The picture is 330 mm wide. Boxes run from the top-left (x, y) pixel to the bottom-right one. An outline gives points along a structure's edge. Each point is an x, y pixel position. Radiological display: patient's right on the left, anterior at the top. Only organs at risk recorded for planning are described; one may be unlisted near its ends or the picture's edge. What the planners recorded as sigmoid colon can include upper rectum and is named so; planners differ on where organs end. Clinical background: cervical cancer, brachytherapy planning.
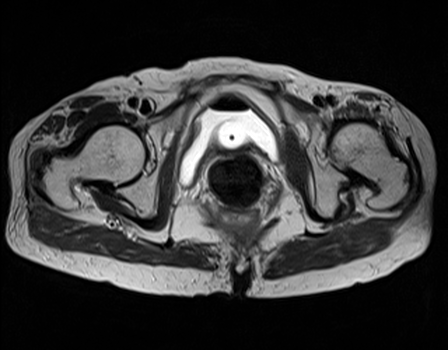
Brachytherapy planning MRI of the pelvis, T2-weighted axial section.
Level: about 1.5 cm caudal to the center of the femoral heads. The bladder is 7.5 x 7.0 cm in width and depth on this image. A gap of 28 mm separates the bladder from the rectum on this image.
The bladder lies at outline 221,93 244,95 270,121 279,137 279,160 273,163 254,144 216,147 202,160 195,181 189,186 182,186 178,182 178,163 191,122.
The rectum is seen at outline 220,209 227,212 256,210 259,216 244,234 237,234 230,231 223,224 217,213.